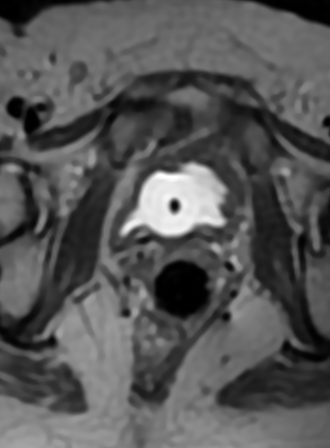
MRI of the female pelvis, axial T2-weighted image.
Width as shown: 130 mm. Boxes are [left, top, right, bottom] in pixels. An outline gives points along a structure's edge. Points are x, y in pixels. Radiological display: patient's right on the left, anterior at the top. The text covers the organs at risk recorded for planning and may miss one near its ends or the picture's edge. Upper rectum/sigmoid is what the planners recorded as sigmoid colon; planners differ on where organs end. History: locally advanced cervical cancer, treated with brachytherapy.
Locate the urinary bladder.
Outline 218,133 244,189 236,223 221,233 197,229 178,238 144,236 125,250 112,248 112,219 138,180 161,159.
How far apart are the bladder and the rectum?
The urinary bladder and the rectum lie 27 mm apart at their closest.
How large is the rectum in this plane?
The rectum is 19 x 22 mm in width and depth here.
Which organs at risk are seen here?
Organs at risk on this image: the urinary bladder and the rectum.
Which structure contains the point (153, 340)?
Rectum.